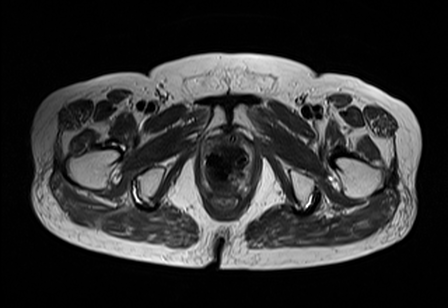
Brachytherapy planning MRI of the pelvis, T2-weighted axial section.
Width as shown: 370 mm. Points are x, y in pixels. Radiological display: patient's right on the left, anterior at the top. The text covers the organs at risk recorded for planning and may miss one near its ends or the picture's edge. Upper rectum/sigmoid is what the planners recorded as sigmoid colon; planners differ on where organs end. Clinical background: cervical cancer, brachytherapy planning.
The slice passes about 2.5 cm below the center of the femoral heads. Organs at risk on this image: the rectum. The rectum measures 2.8 x 1.4 cm (width x depth).
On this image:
- Rectum: (221, 203)